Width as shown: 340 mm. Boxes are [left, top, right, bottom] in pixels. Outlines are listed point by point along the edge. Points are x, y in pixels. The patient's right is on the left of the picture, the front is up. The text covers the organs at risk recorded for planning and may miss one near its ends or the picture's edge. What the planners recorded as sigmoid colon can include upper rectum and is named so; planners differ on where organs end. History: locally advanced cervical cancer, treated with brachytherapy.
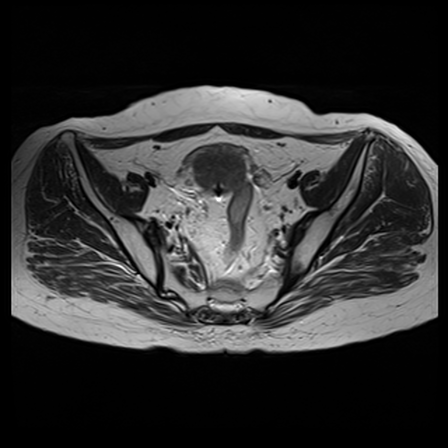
MRI of the female pelvis, axial T2 slice.
The slice passes about 5.5 cm above the center of the femoral heads. Organs at risk on this image: the upper rectum/sigmoid. The upper rectum/sigmoid is seen to the patient's left of the midline.
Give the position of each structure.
The upper rectum/sigmoid lies at outline 245,184 251,186 251,198 245,210 245,226 242,237 238,245 234,248 231,245 231,230 228,224 228,203.